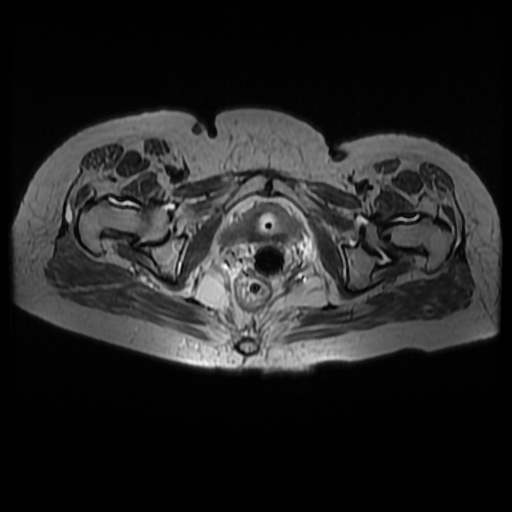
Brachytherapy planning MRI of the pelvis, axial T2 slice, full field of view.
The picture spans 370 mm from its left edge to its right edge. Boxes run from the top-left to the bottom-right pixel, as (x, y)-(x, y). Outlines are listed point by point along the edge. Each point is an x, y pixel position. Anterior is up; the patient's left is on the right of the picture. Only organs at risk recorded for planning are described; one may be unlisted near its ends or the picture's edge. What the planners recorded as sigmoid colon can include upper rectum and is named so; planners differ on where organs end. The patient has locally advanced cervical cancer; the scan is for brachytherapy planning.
This image is taken about 1.5 cm below the center of the femoral heads. Organs at risk on this slice: the bladder and the rectum. The bladder is 60 x 29 mm in width and depth on this image. The rectum is 28 x 30 mm in width and depth here. The bladder and the rectum lie 21 mm apart at their closest.
[{"name": "bladder", "at": "outline (260, 204) (272, 204) (285, 210) (298, 225) (299, 235) (266, 237) (232, 243) (219, 242) (218, 238) (221, 232) (237, 215)"}, {"name": "rectum", "at": "outline (246, 270) (252, 271) (255, 277) (267, 281) (271, 286) (271, 296) (265, 306) (252, 311) (239, 308) (233, 297) (233, 282) (240, 273)"}]